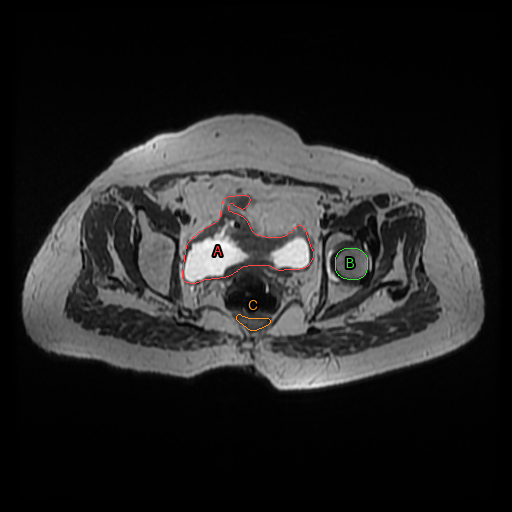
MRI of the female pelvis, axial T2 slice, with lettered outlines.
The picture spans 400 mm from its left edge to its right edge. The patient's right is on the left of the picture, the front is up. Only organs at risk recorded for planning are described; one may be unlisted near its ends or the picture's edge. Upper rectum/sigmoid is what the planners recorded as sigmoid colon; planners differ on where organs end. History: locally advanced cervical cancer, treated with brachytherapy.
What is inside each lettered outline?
A: urinary bladder
B: left femoral head
C: rectum
Level: about 1.5 cm cranial to the center of the femoral heads.